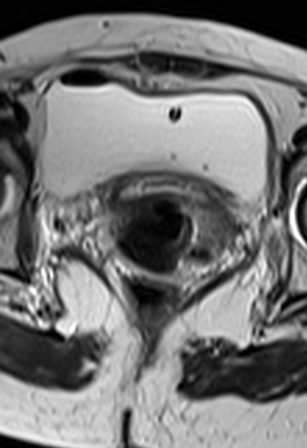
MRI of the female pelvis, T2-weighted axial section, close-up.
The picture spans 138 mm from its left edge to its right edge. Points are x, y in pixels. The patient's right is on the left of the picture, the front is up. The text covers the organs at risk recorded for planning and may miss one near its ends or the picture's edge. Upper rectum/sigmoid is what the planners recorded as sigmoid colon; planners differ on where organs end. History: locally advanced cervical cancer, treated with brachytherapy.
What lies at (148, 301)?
Rectum.
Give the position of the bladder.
(98, 126).
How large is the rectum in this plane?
The rectum measures 2.4 x 2.5 cm (width x depth).
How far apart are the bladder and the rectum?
The bladder and the rectum lie 39 mm apart at their closest.
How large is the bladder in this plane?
The bladder is 10.6 x 6.0 cm in width and depth on this image.